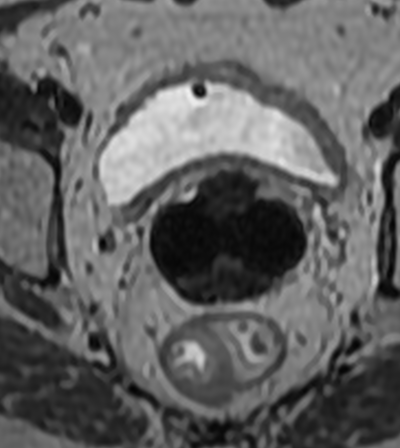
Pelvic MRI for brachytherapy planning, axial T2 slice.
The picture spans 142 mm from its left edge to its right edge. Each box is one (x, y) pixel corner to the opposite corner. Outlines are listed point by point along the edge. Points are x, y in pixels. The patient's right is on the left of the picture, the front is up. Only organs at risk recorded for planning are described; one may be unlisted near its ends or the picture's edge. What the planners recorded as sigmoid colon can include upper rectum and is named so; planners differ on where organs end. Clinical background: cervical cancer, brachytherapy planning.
This slice includes the bladder and the rectum.
The bladder occupies box (92, 64) to (346, 225).
Rectum: box (163, 310) to (287, 406).